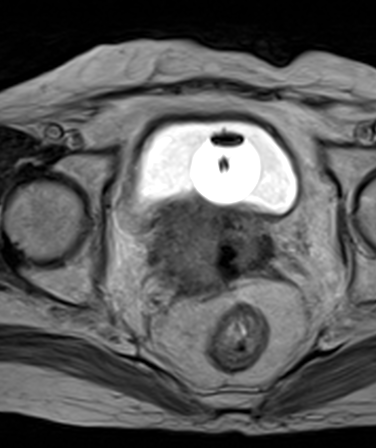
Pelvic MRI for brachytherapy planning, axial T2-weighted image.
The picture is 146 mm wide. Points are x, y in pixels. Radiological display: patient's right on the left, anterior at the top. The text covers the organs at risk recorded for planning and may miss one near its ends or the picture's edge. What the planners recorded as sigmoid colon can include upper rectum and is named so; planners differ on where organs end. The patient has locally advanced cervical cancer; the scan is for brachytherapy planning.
Organs at risk on this image: the bladder, the rectum and the right femoral head. A gap of 36 mm separates the bladder from the rectum on this image.
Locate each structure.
The bladder lies at (224, 161).
The rectum is seen at (237, 343).
The right femoral head lies at (45, 222).